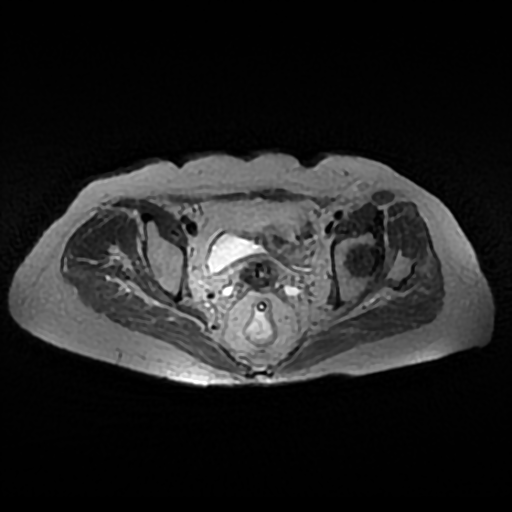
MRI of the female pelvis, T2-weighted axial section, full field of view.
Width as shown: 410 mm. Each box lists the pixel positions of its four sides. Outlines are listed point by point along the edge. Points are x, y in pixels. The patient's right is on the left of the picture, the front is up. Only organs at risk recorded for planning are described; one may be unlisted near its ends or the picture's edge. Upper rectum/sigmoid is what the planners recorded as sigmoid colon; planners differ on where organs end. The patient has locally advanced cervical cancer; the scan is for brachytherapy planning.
This image is taken about 2 cm cranial to the center of the femoral heads. The urinary bladder is 90 x 42 mm in width and depth on this image. The rectum is 27 x 39 mm in width and depth here.
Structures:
- Urinary bladder: box left=205, top=223, right=316, bottom=275
- Rectum: box left=243, top=298, right=276, bottom=346